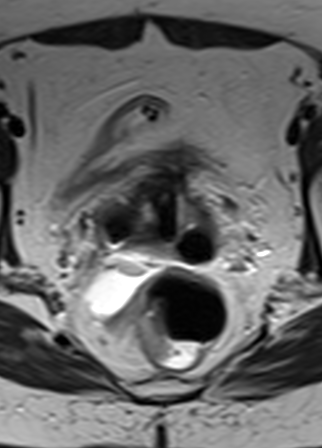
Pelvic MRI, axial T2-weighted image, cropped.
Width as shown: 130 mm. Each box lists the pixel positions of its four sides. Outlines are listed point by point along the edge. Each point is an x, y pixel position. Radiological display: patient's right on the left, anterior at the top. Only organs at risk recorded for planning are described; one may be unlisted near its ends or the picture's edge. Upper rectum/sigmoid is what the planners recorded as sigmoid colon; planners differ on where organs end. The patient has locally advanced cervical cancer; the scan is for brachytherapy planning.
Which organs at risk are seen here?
Organs at risk on this image: the urinary bladder and the rectum.
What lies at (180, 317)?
Rectum.
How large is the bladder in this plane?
The urinary bladder measures 6.0 x 4.1 cm (width x depth).
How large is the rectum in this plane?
The rectum is 5.0 x 4.1 cm in width and depth here.
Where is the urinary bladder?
Outline (140, 96) (159, 98) (167, 111) (127, 130) (93, 161) (90, 169) (96, 172) (132, 161) (148, 148) (180, 143) (201, 151) (206, 161) (198, 169) (140, 172) (93, 185) (77, 196) (67, 196) (61, 185) (75, 172) (88, 140) (119, 109).